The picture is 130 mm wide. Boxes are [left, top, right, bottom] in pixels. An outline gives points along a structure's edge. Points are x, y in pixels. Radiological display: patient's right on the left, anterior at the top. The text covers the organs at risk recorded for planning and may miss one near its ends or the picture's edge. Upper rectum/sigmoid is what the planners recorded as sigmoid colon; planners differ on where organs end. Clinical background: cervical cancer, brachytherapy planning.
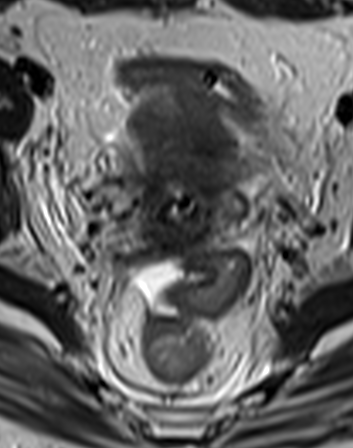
Pelvic MRI, axial T2-weighted image, cropped.
The urinary bladder measures 55 x 25 mm (width x depth). The upper rectum/sigmoid lies across the midline.
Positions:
- Urinary bladder: outline 137,59 195,59 198,62 212,62 232,73 263,103 263,117 256,124 249,124 232,103 192,86 178,86 175,83 130,86 117,76 117,69 124,62 134,62
- Upper rectum/sigmoid: outline 226,249 243,249 253,260 253,280 229,307 195,327 205,341 205,361 198,372 181,385 168,385 147,365 144,355 147,327 158,317 178,310 168,307 161,294 192,273 185,263 192,253